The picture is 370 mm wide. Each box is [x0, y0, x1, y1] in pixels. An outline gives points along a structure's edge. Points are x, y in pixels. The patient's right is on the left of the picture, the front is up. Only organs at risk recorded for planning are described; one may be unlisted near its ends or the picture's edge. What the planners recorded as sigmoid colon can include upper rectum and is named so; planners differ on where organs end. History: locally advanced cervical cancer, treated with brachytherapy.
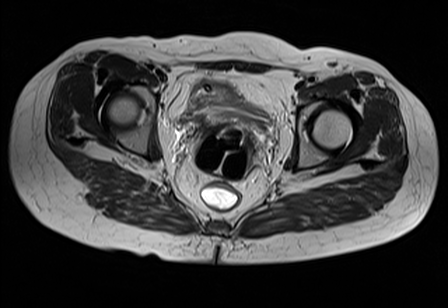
Brachytherapy planning MRI of the pelvis, axial T2-weighted image, whole slice.
Level: about 1.5 cm cranial to the center of the femoral heads. The rectum is 3.4 x 2.4 cm in width and depth here.
Positions:
- Urinary bladder: outline 200,80 231,84 237,93 241,94 249,104 262,109 268,115 268,121 256,122 238,114 223,114 181,122 179,112 185,108 189,93
- Rectum: outline 210,182 228,182 233,185 240,195 240,203 227,210 207,206 200,196 200,191
- Right femoral head: outline 122,97 129,97 136,102 136,114 129,123 121,123 111,115 112,102
- Left femoral head: outline 324,109 338,111 349,118 349,137 342,144 321,146 315,140 314,125